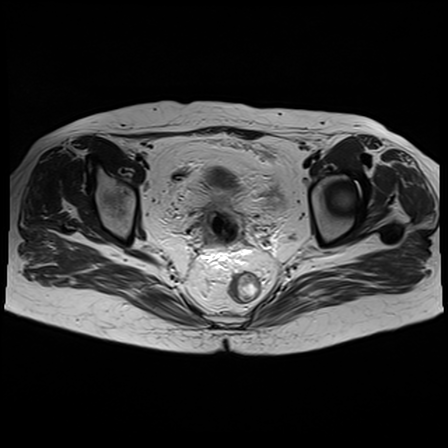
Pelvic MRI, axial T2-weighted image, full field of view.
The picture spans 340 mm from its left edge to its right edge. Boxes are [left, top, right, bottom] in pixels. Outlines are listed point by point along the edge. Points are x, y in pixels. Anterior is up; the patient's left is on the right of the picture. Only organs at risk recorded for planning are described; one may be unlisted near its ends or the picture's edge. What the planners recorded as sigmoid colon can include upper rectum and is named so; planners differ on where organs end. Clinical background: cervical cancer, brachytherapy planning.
The slice passes about 1.5 cm cranial to the center of the femoral heads. The rectum is 27 x 26 mm in width and depth here. The bladder appears as two separate parts on this slice.
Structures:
- Bladder (part 1): outline 188,161 196,161 199,163 200,165 199,170 188,175 179,182 174,182 171,181 170,175 174,168 178,165 182,165
- Bladder (part 2): outline 273,188 277,189 284,198 283,205 279,207 272,207 269,206 268,203 266,193 268,191
- Rectum: outline 238,270 254,270 261,279 259,290 247,303 235,301 227,294 227,284
- Left femoral head: outline 335,186 347,188 353,195 353,202 352,205 347,209 342,212 333,210 328,205 329,193